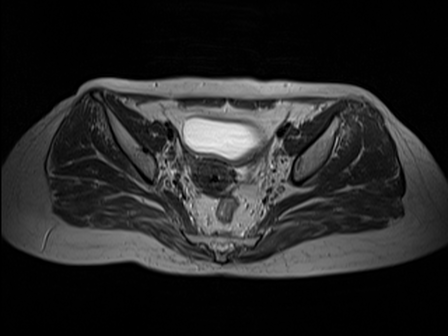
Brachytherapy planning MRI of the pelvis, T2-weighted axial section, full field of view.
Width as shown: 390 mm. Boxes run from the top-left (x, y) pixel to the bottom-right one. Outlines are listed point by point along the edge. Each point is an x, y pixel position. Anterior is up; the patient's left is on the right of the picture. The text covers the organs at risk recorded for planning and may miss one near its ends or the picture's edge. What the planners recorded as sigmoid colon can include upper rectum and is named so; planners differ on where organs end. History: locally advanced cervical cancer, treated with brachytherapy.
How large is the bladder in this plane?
The bladder is 7.1 x 4.0 cm in width and depth on this image.
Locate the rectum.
Box (216, 197) to (237, 220).
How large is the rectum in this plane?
The rectum measures 2.0 x 2.1 cm (width x depth).
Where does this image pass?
Level: about 4.5 cm cranial to the center of the femoral heads.
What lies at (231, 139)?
Bladder.